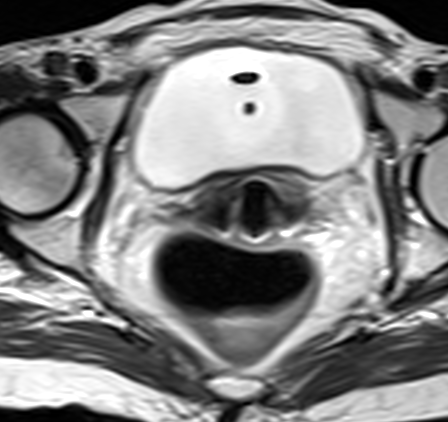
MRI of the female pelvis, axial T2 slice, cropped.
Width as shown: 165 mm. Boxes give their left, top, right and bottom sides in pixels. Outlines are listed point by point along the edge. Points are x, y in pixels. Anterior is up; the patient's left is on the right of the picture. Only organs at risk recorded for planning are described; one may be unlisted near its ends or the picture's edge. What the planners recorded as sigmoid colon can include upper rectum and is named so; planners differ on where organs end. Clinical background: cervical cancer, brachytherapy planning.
The rectum is 63 x 47 mm in width and depth here. The bladder and the rectum lie 18 mm apart at their closest.
[{"name": "bladder", "at": "outline (216, 40) (331, 62) (361, 107) (361, 157) (328, 174) (216, 171) (188, 188) (143, 185) (127, 163) (129, 129) (163, 68)"}, {"name": "rectum", "at": "outline (171, 236) (303, 247) (320, 264) (320, 294) (244, 361) (227, 361) (183, 322) (160, 292) (155, 261)"}]